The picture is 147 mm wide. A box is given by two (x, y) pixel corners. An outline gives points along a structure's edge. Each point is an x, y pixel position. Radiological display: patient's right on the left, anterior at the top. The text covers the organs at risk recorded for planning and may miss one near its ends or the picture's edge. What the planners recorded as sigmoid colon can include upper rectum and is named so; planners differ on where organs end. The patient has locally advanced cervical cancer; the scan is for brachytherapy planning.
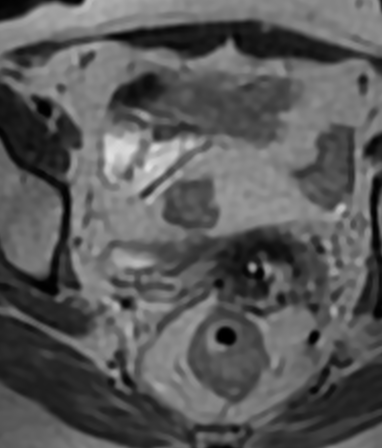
MRI of the female pelvis, axial T2 slice, close-up.
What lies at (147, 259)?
Bladder.
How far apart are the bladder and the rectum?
A gap of 20 mm separates the bladder from the rectum on this image.
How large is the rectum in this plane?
The rectum measures 3.0 x 3.6 cm (width x depth).
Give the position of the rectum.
Outline (220, 308) (253, 324) (267, 351) (265, 365) (233, 400) (190, 365) (196, 333).
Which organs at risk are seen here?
Organs at risk on this image: the bladder and the rectum.